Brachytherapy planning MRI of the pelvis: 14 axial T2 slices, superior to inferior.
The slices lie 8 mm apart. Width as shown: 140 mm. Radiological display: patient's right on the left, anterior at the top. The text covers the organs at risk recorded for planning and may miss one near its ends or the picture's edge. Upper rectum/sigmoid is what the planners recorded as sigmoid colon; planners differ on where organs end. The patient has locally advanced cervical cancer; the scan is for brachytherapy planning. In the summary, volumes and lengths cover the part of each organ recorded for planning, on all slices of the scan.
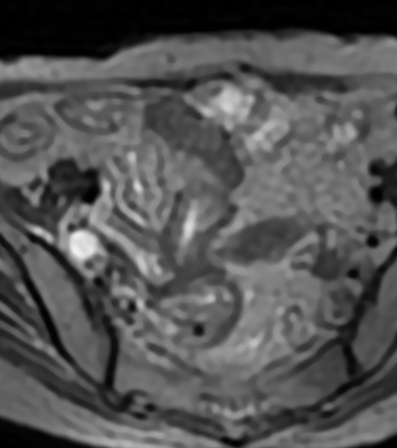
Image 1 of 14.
This slice includes the upper rectum/sigmoid. The upper rectum/sigmoid lies to the patient's right of the midline.
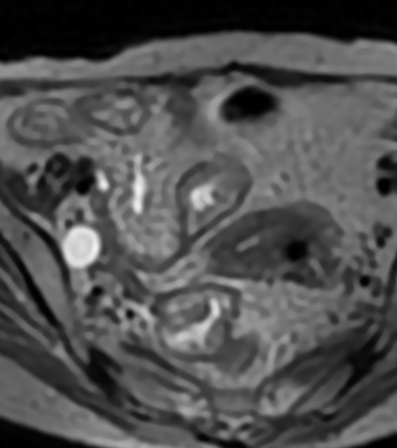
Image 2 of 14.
Organs at risk on this image: the upper rectum/sigmoid.
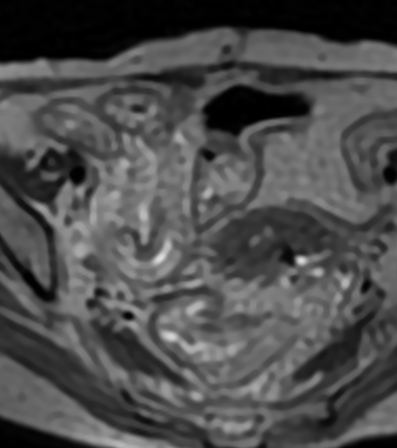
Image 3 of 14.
This slice includes the upper rectum/sigmoid. The upper rectum/sigmoid lies across the midline.
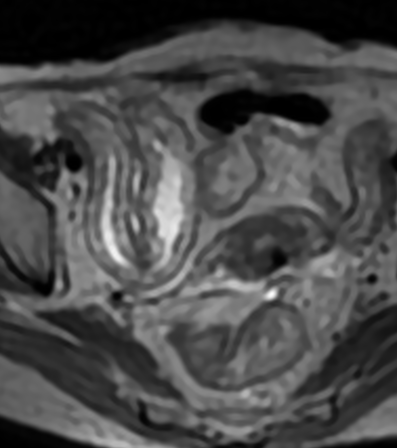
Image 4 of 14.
Organs at risk on this image: the rectum. The rectum is 4.8 x 3.2 cm in width and depth here.
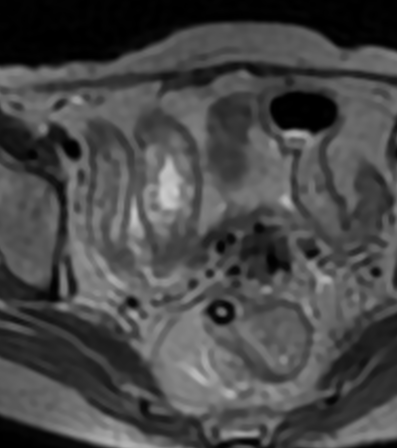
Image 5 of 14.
Organs at risk on this image: the rectum.
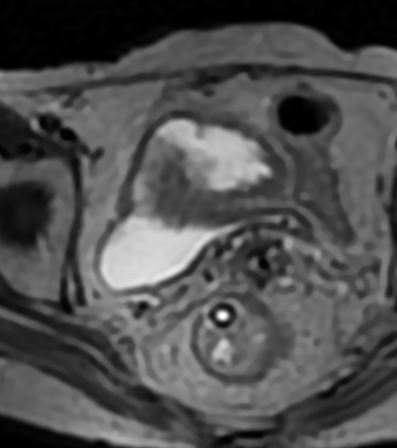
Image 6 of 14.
Organs at risk on this image: the urinary bladder and the rectum.
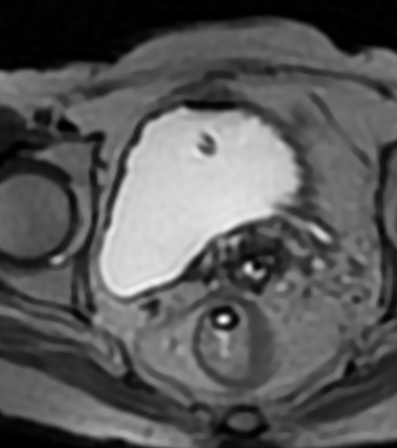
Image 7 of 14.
Organs at risk on this image: the urinary bladder and the rectum.
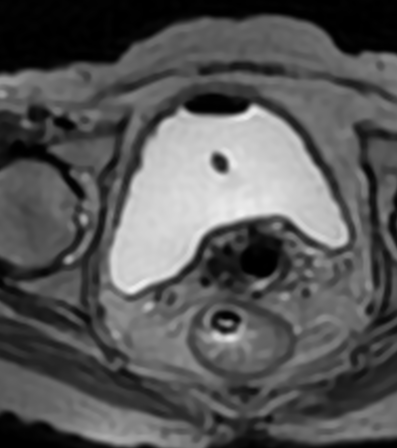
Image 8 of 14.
This slice includes the urinary bladder and the rectum. The urinary bladder is 8.5 x 7.6 cm in width and depth on this image. The urinary bladder and the rectum lie 13 mm apart at their closest.
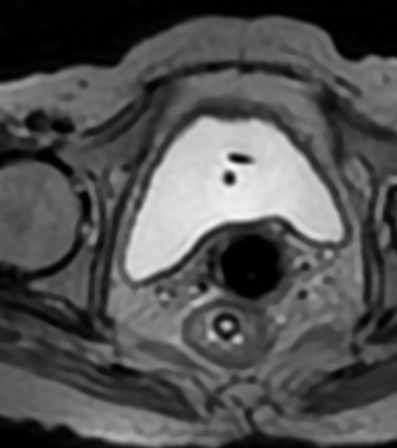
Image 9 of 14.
This slice includes the urinary bladder and the rectum. The urinary bladder is 7.9 x 6.5 cm in width and depth on this image. The urinary bladder and the rectum lie 18 mm apart at their closest.
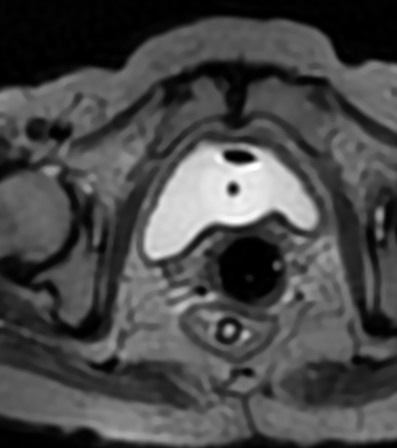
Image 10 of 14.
Organs at risk on this image: the urinary bladder and the rectum. The rectum is 3.4 x 2.2 cm in width and depth here. A gap of 18 mm separates the urinary bladder from the rectum on this image.
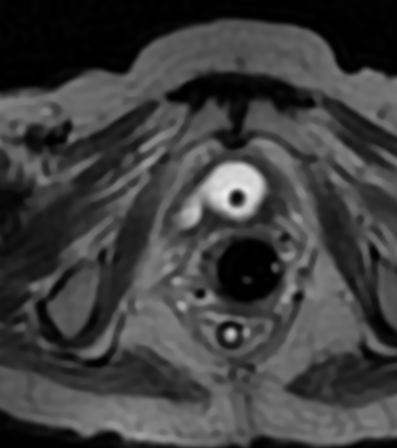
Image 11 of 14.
Organs at risk on this slice: the urinary bladder and the rectum. The rectum measures 3.3 x 2.0 cm (width x depth).
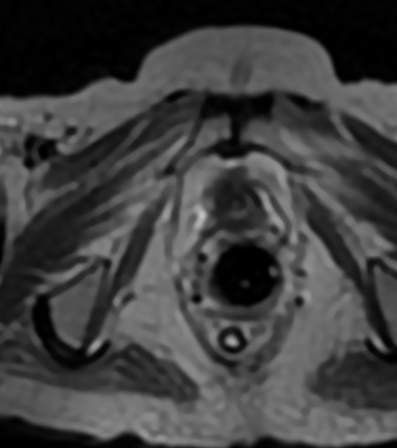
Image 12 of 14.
Organs at risk on this slice: the rectum.
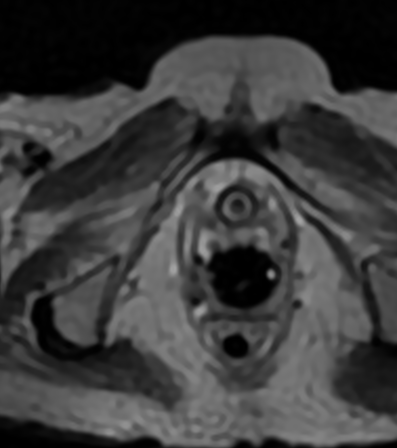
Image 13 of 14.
Organs at risk on this slice: the rectum. The rectum measures 2.7 x 2.0 cm (width x depth).
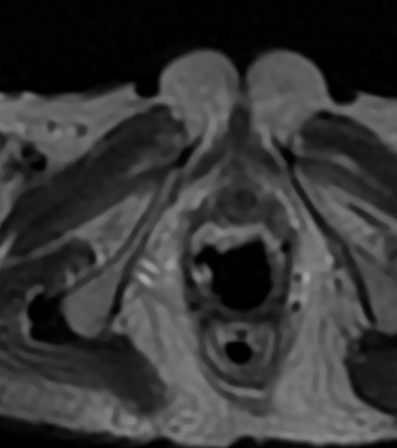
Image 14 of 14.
This slice includes the rectum.
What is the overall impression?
The urinary bladder takes up about 131 mL and is 4.8 cm tall as recorded. The recorded part of the rectum is 8.4 cm tall, about 51 mL. The recorded part of the upper rectum/sigmoid is 2.4 cm tall, about 23 mL. The rectum is deepest on image 4 (32 mm front to back).